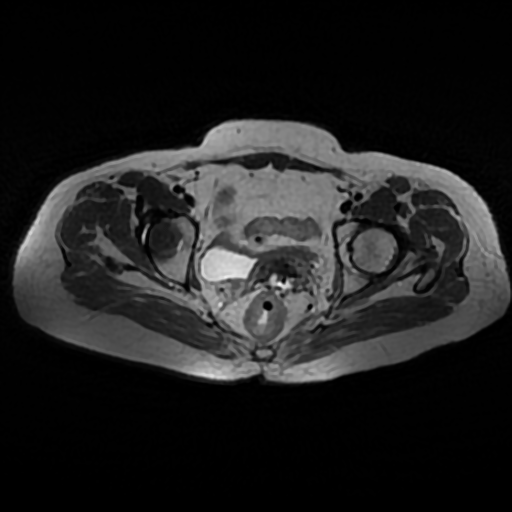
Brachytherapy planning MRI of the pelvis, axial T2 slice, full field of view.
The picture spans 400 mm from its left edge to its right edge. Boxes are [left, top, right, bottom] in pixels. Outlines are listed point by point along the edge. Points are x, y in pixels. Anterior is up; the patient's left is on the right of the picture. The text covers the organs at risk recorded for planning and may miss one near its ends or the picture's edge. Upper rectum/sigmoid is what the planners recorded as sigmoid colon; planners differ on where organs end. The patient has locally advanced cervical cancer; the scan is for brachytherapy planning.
This image is taken about 0.5 cm above the center of the femoral heads. Organs at risk on this image: the urinary bladder, the rectum and the left femoral head. The urinary bladder is 48 x 40 mm in width and depth on this image. The rectum is 34 x 39 mm in width and depth here. A gap of 16 mm separates the urinary bladder from the rectum on this image.
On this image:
- Urinary bladder: outline 220,233 225,233 232,245 245,248 259,257 251,274 245,280 225,280 213,283 206,281 200,275 198,267 199,257 202,251
- Rectum: outline 263,292 269,292 276,296 288,310 288,315 281,328 271,339 266,341 261,341 245,326 247,311
- Left femoral head: outline 371,228 381,228 390,233 396,243 392,262 381,273 364,271 352,260 352,242